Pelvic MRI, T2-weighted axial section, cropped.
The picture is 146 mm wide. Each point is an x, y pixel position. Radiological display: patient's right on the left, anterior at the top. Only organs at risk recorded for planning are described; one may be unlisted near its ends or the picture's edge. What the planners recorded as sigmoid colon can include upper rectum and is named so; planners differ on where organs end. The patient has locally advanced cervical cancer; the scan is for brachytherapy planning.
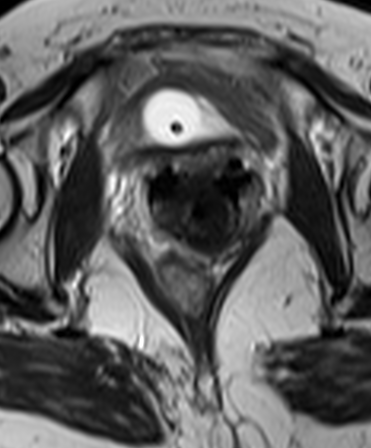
The urinary bladder is 66 x 41 mm in width and depth on this image. The rectum is 20 x 24 mm in width and depth here.
[{"name": "urinary bladder", "at": "(176, 106)"}, {"name": "rectum", "at": "(186, 281)"}]